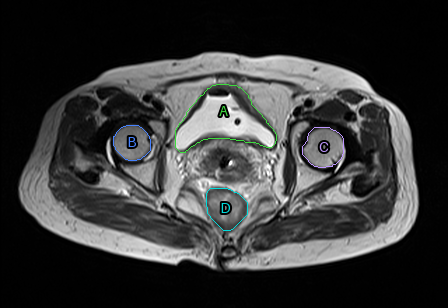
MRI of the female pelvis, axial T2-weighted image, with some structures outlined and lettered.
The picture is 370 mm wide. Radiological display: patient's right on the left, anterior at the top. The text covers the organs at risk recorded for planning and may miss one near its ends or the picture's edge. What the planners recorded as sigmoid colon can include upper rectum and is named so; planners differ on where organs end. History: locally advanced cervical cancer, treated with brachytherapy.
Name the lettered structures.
A: bladder
B: right femoral head
C: left femoral head
D: rectum
Level: about 1 cm cranial to the center of the femoral heads.